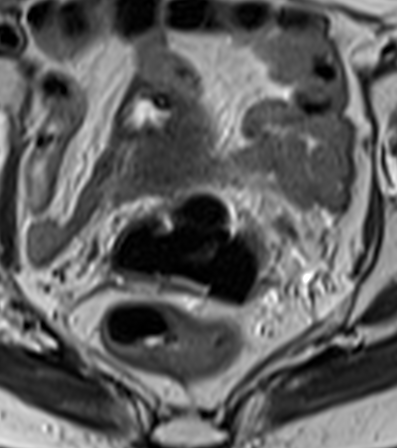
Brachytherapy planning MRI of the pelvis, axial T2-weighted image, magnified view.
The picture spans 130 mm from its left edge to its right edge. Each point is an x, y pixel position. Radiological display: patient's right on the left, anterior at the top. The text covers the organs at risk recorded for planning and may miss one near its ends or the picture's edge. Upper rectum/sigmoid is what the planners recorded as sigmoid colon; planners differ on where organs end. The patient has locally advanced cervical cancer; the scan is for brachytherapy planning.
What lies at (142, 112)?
Bladder.
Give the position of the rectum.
(162, 339).
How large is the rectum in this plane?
The rectum is 4.4 x 2.4 cm in width and depth here.
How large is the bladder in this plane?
The bladder is 1.9 x 1.9 cm in width and depth on this image.
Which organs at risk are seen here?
This slice includes the bladder and the rectum.